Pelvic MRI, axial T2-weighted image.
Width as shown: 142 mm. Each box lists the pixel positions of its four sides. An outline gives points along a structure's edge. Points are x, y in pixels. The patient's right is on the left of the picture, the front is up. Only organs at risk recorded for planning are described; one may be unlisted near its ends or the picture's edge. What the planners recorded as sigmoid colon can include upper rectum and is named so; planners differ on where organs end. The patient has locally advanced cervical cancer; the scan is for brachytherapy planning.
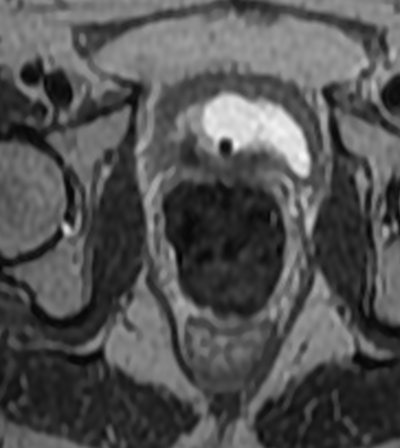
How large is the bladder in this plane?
The urinary bladder measures 61 x 38 mm (width x depth).
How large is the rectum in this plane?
The rectum measures 33 x 24 mm (width x depth).
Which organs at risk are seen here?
Organs at risk on this slice: the urinary bladder and the rectum.
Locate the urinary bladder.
Box left=145, top=73, right=315, bottom=179.
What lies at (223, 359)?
Rectum.